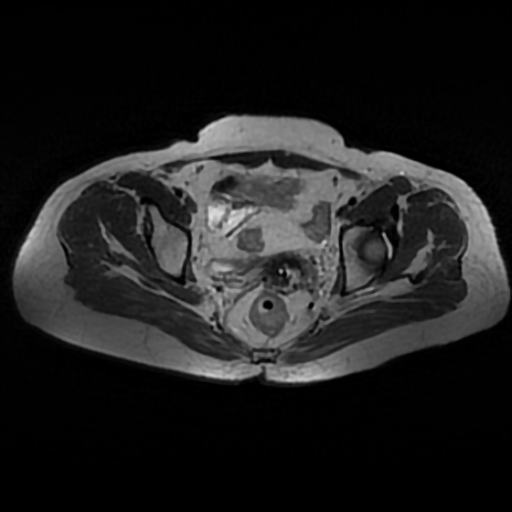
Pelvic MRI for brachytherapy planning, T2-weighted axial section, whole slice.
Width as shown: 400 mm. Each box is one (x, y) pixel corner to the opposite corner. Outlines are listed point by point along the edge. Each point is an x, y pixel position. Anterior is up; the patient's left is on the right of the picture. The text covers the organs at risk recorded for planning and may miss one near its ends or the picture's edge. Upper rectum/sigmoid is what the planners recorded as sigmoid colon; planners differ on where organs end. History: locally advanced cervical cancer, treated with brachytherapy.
Level: about 1.5 cm cranial to the center of the femoral heads. The urinary bladder is 4.3 x 1.4 cm in width and depth on this image. The rectum is 3.0 x 3.6 cm in width and depth here. The urinary bladder and the rectum lie 20 mm apart at their closest.
The urinary bladder lies at box (206, 257) to (260, 274).
Rectum: box (250, 291) to (288, 336).
The left femoral head is seen at box (362, 238) to (384, 261).